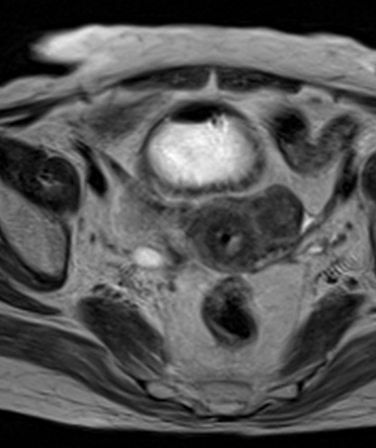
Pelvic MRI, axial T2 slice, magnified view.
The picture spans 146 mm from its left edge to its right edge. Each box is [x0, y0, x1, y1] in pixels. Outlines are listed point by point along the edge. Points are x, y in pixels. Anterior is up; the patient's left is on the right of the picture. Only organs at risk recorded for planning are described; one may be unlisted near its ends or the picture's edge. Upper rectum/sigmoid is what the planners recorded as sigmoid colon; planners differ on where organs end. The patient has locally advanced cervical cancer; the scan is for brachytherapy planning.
The urinary bladder measures 47 x 35 mm (width x depth).
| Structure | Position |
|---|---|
| urinary bladder | box [141, 101, 261, 191] |
| rectum | box [196, 277, 252, 341] |